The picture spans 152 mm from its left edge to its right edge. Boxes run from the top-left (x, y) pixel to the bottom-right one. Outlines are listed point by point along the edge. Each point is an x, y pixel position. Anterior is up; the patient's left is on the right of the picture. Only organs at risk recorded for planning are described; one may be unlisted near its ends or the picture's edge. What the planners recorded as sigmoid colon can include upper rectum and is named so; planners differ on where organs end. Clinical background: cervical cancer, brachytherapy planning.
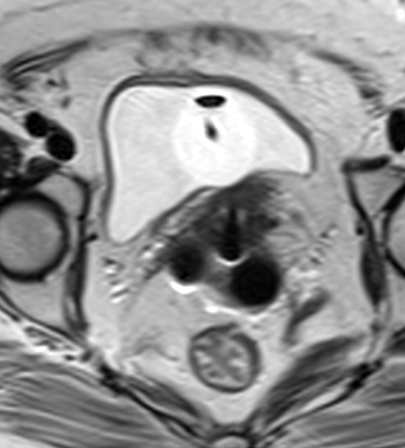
MRI of the female pelvis, T2-weighted axial section.
The bladder measures 8.0 x 6.6 cm (width x depth). The bladder and the rectum lie 42 mm apart at their closest.
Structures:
- Bladder: box (105, 73) to (316, 246)
- Rectum: box (192, 329) to (258, 394)